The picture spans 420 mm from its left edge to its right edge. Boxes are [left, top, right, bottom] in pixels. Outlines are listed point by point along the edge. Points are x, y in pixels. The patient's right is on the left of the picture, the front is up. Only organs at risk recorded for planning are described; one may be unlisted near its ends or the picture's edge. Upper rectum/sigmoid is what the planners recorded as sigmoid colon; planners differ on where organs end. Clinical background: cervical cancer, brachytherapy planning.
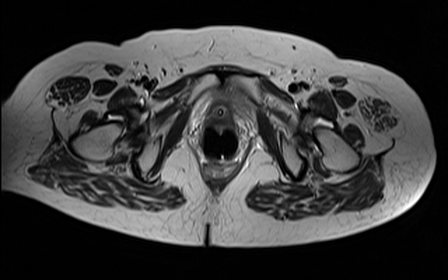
Pelvic MRI, axial T2 slice, full field of view.
The slice passes about 2.5 cm caudal to the center of the femoral heads. The rectum is 32 x 14 mm in width and depth here.
[{"name": "rectum", "at": "box [204, 162, 237, 177]"}]